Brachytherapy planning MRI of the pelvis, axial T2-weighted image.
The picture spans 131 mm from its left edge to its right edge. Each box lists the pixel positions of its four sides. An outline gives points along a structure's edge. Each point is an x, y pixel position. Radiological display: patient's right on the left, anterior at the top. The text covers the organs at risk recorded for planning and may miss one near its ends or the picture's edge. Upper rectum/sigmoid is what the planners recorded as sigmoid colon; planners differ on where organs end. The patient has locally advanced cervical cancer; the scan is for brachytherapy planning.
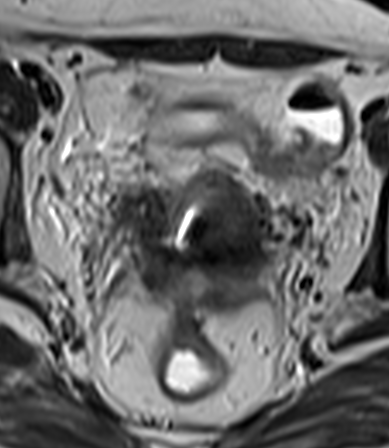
This slice includes the bladder and the rectum. The rectum is 2.2 x 3.0 cm in width and depth here.
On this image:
- Bladder: box left=131, top=82, right=147, bottom=99
- Rectum: box left=158, top=309, right=222, bottom=398